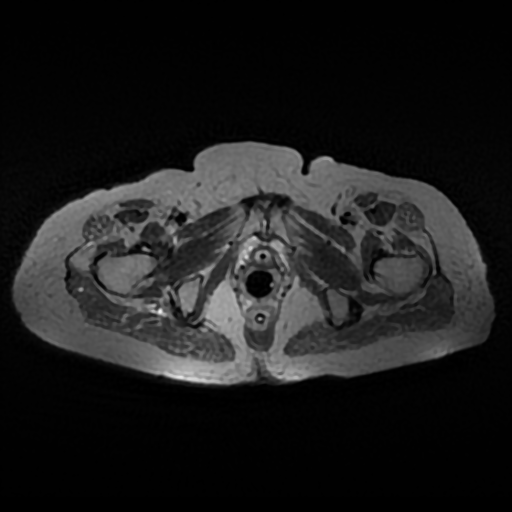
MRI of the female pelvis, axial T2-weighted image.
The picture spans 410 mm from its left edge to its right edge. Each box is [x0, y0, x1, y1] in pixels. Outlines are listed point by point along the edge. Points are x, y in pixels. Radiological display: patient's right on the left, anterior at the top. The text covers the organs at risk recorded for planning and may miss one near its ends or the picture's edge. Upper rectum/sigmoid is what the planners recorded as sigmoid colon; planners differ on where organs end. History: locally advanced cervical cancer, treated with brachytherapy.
The slice passes about 3 cm below the center of the femoral heads. The rectum is 18 x 20 mm in width and depth here.
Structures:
- Rectum: outline 252,306 259,306 269,310 270,312 269,321 266,327 262,330 253,328 248,319 248,310